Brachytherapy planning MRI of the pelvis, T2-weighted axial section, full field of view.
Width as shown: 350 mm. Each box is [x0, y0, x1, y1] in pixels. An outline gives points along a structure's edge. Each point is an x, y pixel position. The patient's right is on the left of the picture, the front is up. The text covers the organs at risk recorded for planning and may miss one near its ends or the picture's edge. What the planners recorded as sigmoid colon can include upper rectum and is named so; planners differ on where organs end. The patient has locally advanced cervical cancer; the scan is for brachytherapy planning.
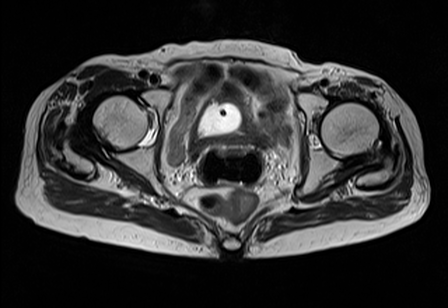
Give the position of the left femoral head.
Outline 346,104 360,105 370,111 375,119 377,132 359,150 339,153 322,140 322,122 336,107.
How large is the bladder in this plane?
The bladder is 65 x 61 mm in width and depth on this image.
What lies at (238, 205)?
Rectum.
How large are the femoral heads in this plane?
In this plane the right femoral head is 46 mm across and the left 46 mm.
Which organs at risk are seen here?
This slice includes the bladder, the rectum and both femoral heads.
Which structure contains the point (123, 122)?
Right femoral head.